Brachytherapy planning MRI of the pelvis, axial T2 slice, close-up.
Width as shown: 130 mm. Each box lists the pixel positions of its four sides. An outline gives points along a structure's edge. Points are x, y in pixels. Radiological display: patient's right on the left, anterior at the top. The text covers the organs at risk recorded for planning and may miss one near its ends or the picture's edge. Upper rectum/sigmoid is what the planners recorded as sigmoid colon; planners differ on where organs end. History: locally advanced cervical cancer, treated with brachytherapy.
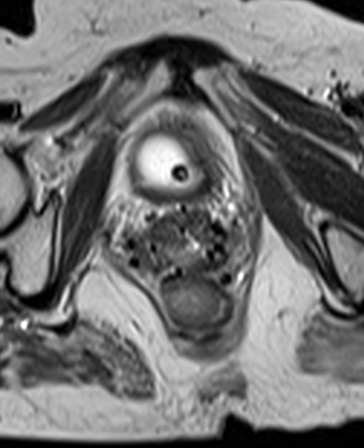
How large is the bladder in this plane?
The bladder measures 31 x 33 mm (width x depth).
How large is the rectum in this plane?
The rectum is 23 x 20 mm in width and depth here.
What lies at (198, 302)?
Rectum.
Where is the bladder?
Outline (172, 111) (192, 117) (212, 143) (215, 186) (198, 201) (149, 201) (131, 183) (137, 140).
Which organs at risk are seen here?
This slice includes the bladder and the rectum.